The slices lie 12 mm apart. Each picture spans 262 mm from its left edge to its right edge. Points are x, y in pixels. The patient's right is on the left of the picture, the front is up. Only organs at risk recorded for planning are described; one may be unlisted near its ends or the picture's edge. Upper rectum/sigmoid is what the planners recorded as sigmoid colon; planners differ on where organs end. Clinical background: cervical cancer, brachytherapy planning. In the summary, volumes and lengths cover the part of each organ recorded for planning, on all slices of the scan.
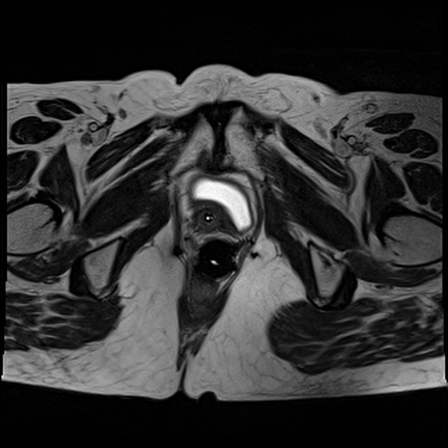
Pelvic MRI for brachytherapy planning: 9 axial T2 slices, inferior to superior.
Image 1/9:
This image is taken about 3.5 cm caudal to the center of the femoral heads. Points: bladder (205, 191).
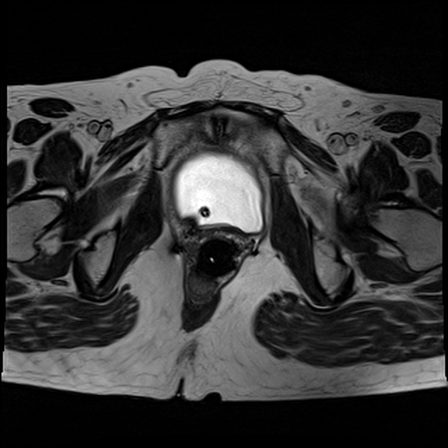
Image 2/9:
Level: about 2 cm caudal to the center of the femoral heads. Points: bladder (217, 188).
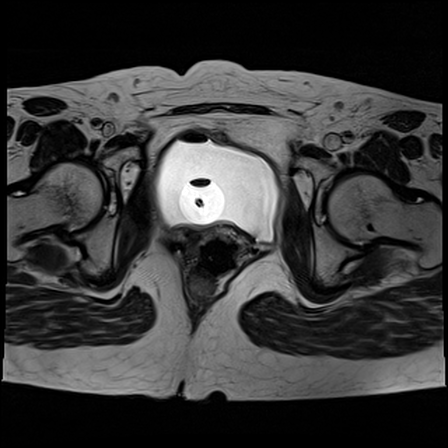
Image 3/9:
The slice passes about 1 cm caudal to the center of the femoral heads. Points: bladder (200, 178).
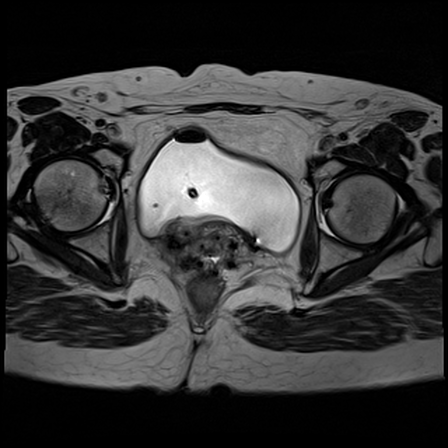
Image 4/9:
This image is taken near the widest part of the femoral heads. Points: bladder (233, 188), rectum (200, 290), right femoral head (70, 195), left femoral head (361, 207).
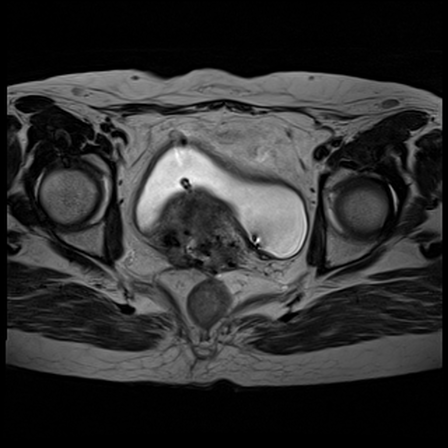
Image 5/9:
This image is taken about 1.5 cm above the center of the femoral heads. Points: bladder (272, 213), rectum (206, 303), right femoral head (69, 198), left femoral head (364, 207). The rectum is 2.6 x 2.9 cm in width and depth here. The bladder and the rectum lie 29 mm apart at their closest.
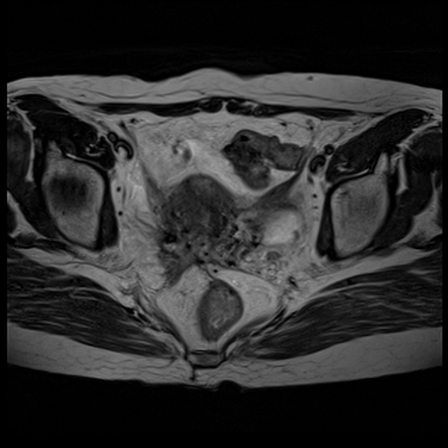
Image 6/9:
The slice passes about 2.5 cm cranial to the center of the femoral heads. Points: bladder (283, 224), rectum (220, 308).
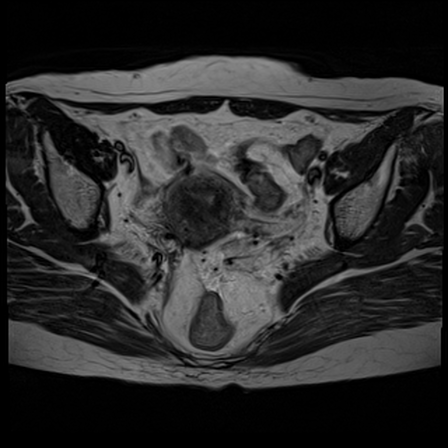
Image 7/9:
Level: about 4 cm cranial to the center of the femoral heads. Points: rectum (209, 329).
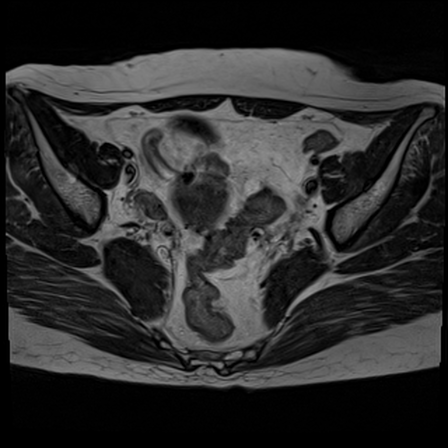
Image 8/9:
Level: about 5 cm cranial to the center of the femoral heads. Points: upper rectum/sigmoid (224, 244). The upper rectum/sigmoid is seen across the midline.
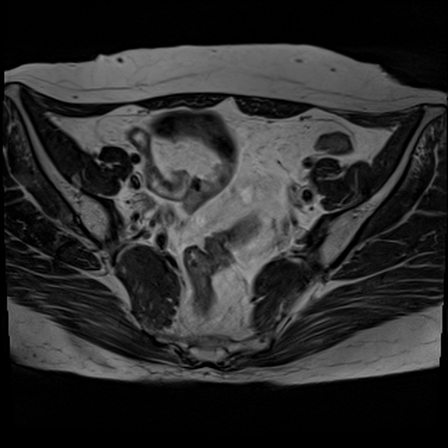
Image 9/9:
Level: about 6 cm above the center of the femoral heads. Points: upper rectum/sigmoid (203, 262). The upper rectum/sigmoid is seen across the midline.
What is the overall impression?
- Bladder, as recorded: about 181 mL, 7.0 cm tall.
- The recorded part of the rectum is 5.4 cm tall, about 31 mL.
- The recorded part of the upper rectum/sigmoid is 1.8 cm tall, about 33 mL.
- The rectum is deepest on image 7 (36 mm front to back).
- The femoral heads are widest near image 4.